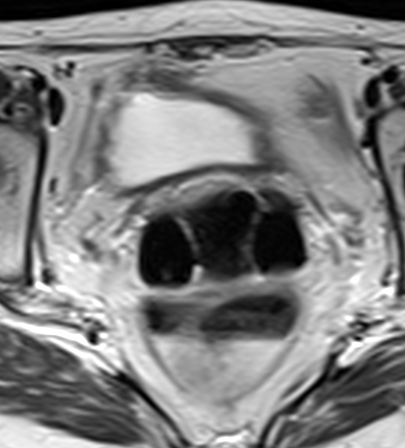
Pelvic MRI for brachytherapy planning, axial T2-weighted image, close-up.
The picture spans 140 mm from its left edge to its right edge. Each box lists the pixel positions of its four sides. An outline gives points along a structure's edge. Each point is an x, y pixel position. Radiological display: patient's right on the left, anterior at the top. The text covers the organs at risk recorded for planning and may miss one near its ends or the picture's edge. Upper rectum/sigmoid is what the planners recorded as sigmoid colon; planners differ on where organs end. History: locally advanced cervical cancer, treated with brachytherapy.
The rectum is 57 x 41 mm in width and depth here.
[{"name": "urinary bladder", "at": "outline (156, 70) (180, 70) (192, 88) (252, 105) (270, 129) (270, 162) (261, 168) (195, 168) (135, 192) (108, 186) (96, 165) (99, 117) (126, 79)"}, {"name": "rectum", "at": "outline (216, 287) (290, 287) (302, 299) (290, 356) (231, 404) (198, 401) (168, 377) (141, 317) (141, 305) (153, 293)"}]